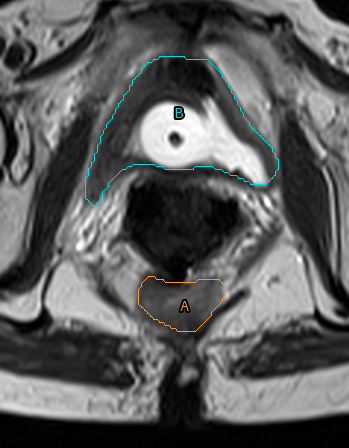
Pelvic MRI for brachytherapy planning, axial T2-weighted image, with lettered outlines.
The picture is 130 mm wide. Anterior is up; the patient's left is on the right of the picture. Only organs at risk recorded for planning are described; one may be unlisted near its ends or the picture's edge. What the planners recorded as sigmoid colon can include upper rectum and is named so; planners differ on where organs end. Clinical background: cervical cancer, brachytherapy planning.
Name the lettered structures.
A: rectum
B: urinary bladder
The urinary bladder and the rectum lie 34 mm apart at their closest.